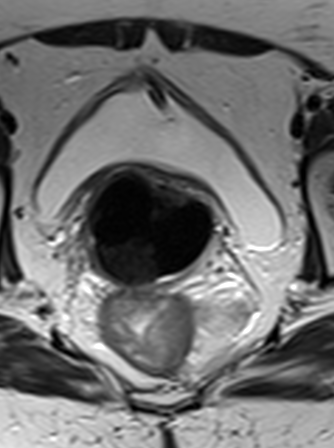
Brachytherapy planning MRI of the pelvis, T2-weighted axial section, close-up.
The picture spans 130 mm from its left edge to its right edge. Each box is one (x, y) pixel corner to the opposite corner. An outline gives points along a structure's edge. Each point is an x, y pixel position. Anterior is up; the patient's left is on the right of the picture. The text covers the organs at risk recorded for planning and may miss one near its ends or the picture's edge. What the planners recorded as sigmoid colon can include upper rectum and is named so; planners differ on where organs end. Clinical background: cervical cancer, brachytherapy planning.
The rectum is 37 x 34 mm in width and depth here.
[{"name": "bladder", "at": "outline 139,66 172,82 245,153 282,209 282,234 271,248 240,240 220,195 206,181 155,164 102,170 71,195 49,231 37,229 32,198 57,139 102,88"}, {"name": "rectum", "at": "box (98, 289) to (193, 376)"}]